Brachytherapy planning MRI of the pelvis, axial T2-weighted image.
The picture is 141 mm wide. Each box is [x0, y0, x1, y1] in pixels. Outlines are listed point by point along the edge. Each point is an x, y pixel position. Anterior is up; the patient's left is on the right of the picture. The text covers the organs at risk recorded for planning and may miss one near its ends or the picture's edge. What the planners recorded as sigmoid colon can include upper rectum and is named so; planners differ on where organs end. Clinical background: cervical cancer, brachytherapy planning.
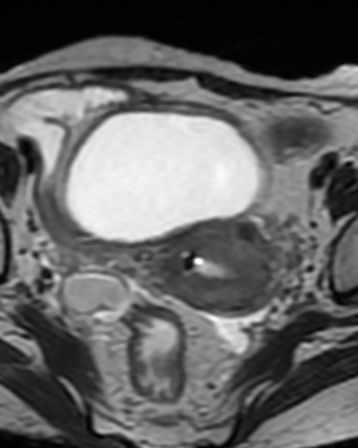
The upper rectum/sigmoid lies to the patient's right of the midline.
The urinary bladder is seen at box [62, 104, 270, 244].
The upper rectum/sigmoid is seen at box [123, 303, 182, 403].